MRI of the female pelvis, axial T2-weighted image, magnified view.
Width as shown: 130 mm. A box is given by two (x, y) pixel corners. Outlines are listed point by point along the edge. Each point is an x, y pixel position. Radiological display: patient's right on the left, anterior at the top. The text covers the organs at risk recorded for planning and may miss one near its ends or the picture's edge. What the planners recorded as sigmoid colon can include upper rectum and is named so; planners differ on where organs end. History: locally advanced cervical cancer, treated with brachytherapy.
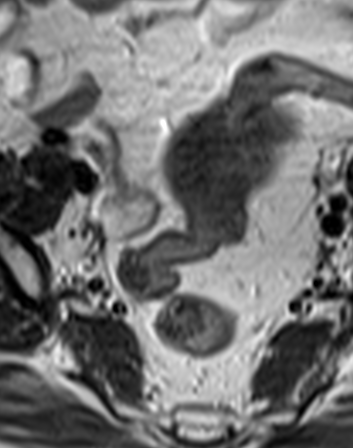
Organs at risk on this image: the upper rectum/sigmoid. The upper rectum/sigmoid appears as two separate parts on this slice.
On this image:
- Upper rectum/sigmoid (part 1): outline (205, 209) (215, 209) (226, 219) (226, 236) (209, 256) (175, 266) (171, 270) (175, 283) (168, 290) (137, 294) (117, 277) (120, 256) (130, 246) (141, 246) (168, 229) (188, 229)
- Upper rectum/sigmoid (part 2): outline (175, 297) (202, 297) (209, 300) (229, 321) (229, 334) (212, 351) (181, 351) (171, 348) (154, 331) (154, 317)